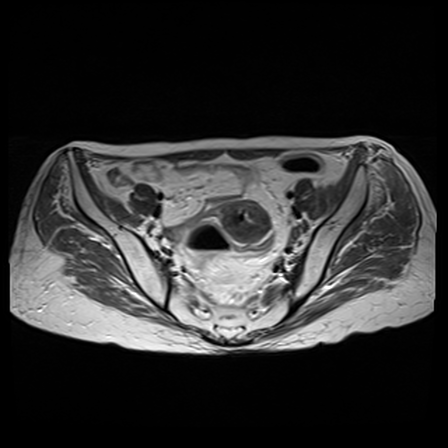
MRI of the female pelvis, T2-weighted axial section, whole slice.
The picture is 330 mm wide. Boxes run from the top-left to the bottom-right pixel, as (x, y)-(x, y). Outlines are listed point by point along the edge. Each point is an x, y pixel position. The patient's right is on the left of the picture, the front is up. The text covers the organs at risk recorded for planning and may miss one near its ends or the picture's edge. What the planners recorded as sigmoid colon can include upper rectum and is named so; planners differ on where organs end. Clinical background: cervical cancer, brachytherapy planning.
This image is taken about 6 cm cranial to the center of the femoral heads. Organs at risk on this slice: the upper rectum/sigmoid. The upper rectum/sigmoid is seen across the midline.
The upper rectum/sigmoid is seen at outline (209, 219) (214, 221) (231, 244) (240, 247) (258, 247) (269, 240) (275, 242) (269, 254) (248, 279) (237, 283) (221, 283) (205, 275) (185, 258) (182, 252) (182, 238) (196, 226).